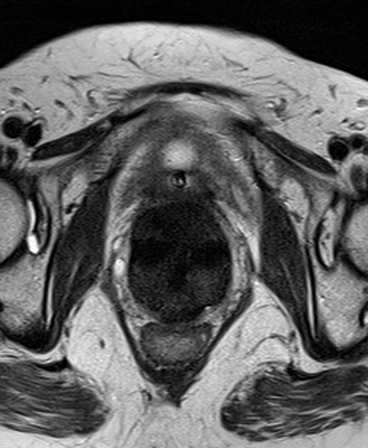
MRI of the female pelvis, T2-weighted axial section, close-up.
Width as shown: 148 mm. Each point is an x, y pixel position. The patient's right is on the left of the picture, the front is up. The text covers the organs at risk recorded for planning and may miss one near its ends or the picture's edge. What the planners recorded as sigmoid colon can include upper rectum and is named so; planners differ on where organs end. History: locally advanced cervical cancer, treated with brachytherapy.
The urinary bladder measures 4.8 x 3.2 cm (width x depth).
The urinary bladder lies at (182, 146).
The rectum lies at (168, 347).